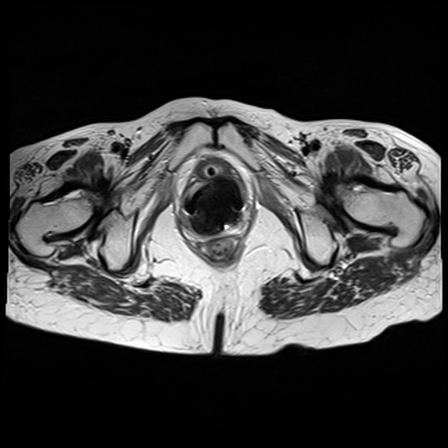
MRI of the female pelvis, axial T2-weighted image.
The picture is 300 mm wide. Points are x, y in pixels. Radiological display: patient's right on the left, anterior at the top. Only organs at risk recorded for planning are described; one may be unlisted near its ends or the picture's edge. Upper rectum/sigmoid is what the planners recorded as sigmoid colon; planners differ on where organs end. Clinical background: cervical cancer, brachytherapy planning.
The slice passes about 2 cm below the center of the femoral heads. The rectum measures 3.0 x 1.8 cm (width x depth).
The rectum is seen at (219, 249).